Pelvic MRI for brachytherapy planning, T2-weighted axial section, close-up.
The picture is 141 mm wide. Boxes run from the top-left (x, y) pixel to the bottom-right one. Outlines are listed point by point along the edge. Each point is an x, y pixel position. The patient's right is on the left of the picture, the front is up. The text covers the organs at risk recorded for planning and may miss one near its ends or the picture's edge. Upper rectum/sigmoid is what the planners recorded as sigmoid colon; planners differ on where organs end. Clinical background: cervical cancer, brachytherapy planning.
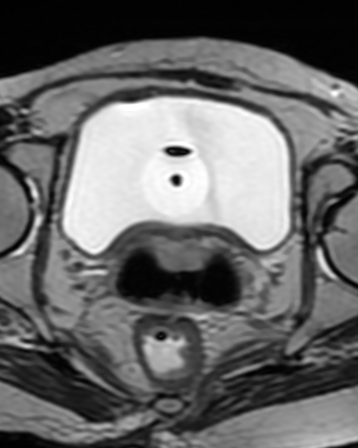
Organs at risk on this slice: the bladder and the rectum. The bladder measures 92 x 66 mm (width x depth). The rectum is 27 x 31 mm in width and depth here. The bladder and the rectum lie 29 mm apart at their closest.
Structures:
- Bladder: box (61, 88) to (294, 255)
- Rectum: box (135, 315) to (203, 392)